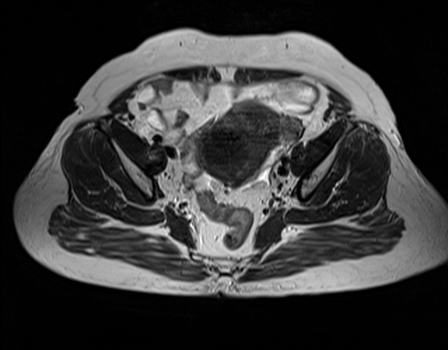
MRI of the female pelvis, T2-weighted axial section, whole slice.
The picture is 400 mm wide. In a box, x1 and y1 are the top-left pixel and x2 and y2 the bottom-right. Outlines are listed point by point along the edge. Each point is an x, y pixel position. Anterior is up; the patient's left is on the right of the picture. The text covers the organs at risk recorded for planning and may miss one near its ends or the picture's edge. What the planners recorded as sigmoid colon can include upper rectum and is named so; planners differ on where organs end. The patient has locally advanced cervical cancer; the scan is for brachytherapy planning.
The slice passes about 4 cm cranial to the center of the femoral heads. This slice includes the upper rectum/sigmoid. The upper rectum/sigmoid is seen across the midline.
[{"name": "upper rectum/sigmoid", "at": "outline 200,189 205,192 210,191 213,193 214,200 227,207 247,209 255,216 251,228 245,235 244,241 238,247 230,247 226,242 226,234 234,228 235,224 234,223 230,226 226,221 214,220 198,206 196,193"}]